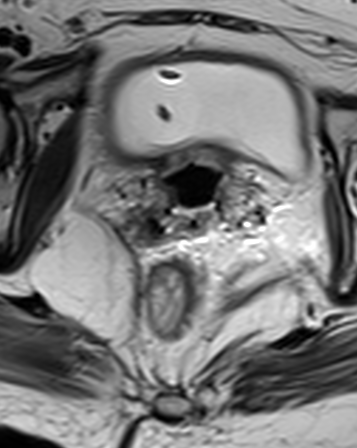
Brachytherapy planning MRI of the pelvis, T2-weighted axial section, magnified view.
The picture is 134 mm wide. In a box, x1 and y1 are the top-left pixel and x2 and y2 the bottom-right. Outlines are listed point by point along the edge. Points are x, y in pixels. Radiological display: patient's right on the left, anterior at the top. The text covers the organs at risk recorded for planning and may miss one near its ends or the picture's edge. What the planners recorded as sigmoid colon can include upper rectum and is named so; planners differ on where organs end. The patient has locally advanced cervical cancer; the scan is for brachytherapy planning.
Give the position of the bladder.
Outline 165,52 249,55 280,66 297,83 306,105 306,173 294,179 246,153 213,145 182,145 153,159 114,153 105,145 105,80 122,63.
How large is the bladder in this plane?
The bladder is 7.8 x 4.9 cm in width and depth on this image.
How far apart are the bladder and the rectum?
The bladder and the rectum lie 39 mm apart at their closest.
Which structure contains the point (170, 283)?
Rectum.
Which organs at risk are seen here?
Organs at risk on this slice: the bladder and the rectum.